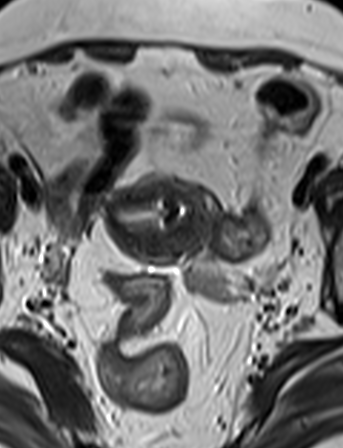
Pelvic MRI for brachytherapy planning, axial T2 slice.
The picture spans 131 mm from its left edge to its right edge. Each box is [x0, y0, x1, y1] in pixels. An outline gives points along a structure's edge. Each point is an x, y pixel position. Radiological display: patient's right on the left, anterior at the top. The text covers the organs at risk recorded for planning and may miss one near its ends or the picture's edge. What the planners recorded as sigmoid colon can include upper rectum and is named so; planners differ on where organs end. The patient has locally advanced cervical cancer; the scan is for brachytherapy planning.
Organs at risk on this image: the upper rectum/sigmoid.
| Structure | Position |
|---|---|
| upper rectum/sigmoid | outline 110,273 121,279 138,273 161,273 170,281 170,307 118,350 121,356 141,356 153,344 170,342 184,356 187,387 181,399 167,410 121,405 98,385 101,350 121,327 121,319 130,307 104,281 |